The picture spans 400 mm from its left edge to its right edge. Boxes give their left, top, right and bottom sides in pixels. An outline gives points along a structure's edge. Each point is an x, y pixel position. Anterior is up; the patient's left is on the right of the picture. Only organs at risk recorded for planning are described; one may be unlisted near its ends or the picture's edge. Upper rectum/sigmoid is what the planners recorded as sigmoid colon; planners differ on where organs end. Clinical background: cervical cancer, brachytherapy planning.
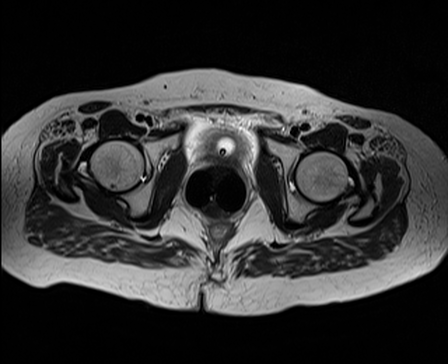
Pelvic MRI for brachytherapy planning, axial T2 slice, whole slice.
The slice passes about 0.5 cm below the center of the femoral heads. Organs at risk on this slice: the urinary bladder and the rectum. The rectum is 22 x 18 mm in width and depth here. A gap of 56 mm separates the urinary bladder from the rectum on this image.
The urinary bladder lies at outline (216, 130) (233, 130) (244, 140) (244, 151) (235, 160) (205, 158) (200, 154) (200, 146) (205, 137).
The rectum occupies outline (221, 223) (230, 223) (233, 227) (226, 233) (220, 241) (216, 241) (210, 235) (209, 227) (212, 224).